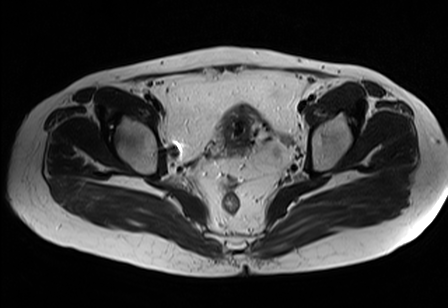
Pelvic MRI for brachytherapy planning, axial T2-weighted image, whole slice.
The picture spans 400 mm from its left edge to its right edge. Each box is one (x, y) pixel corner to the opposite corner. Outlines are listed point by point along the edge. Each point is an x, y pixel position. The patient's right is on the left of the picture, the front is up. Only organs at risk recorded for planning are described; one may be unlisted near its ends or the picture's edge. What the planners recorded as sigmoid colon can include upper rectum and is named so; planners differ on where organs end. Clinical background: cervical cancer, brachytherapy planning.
The slice passes about 2 cm cranial to the center of the femoral heads. The rectum is 18 x 35 mm in width and depth here.
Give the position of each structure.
The rectum lies at box (221, 176) to (240, 215).